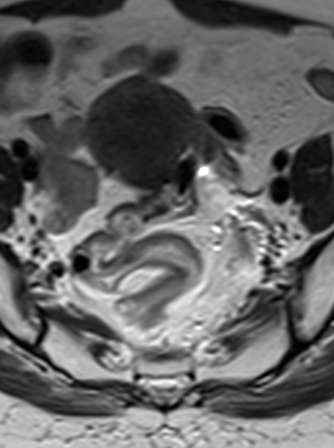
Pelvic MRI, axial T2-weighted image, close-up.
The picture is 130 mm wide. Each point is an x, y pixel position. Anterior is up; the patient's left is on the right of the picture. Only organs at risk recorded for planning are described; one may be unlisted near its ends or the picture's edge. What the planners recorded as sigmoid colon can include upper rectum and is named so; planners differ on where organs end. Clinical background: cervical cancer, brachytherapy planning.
The upper rectum/sigmoid colon lies across the midline.
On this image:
- Upper rectum/sigmoid colon: (181, 259)